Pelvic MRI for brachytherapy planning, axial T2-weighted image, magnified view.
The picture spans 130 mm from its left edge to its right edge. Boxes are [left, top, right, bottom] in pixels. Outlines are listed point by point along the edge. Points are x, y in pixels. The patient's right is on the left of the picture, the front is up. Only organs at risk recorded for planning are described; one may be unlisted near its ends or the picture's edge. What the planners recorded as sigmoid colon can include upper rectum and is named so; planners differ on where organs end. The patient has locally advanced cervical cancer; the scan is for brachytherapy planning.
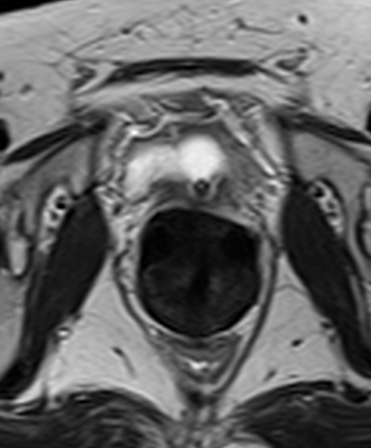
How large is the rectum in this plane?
The rectum is 25 x 14 mm in width and depth here.
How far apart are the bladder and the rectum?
A gap of 50 mm separates the urinary bladder from the rectum on this image.
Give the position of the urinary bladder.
Box [109, 119, 233, 202].
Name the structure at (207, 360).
Rectum.
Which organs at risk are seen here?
Organs at risk on this slice: the urinary bladder and the rectum.